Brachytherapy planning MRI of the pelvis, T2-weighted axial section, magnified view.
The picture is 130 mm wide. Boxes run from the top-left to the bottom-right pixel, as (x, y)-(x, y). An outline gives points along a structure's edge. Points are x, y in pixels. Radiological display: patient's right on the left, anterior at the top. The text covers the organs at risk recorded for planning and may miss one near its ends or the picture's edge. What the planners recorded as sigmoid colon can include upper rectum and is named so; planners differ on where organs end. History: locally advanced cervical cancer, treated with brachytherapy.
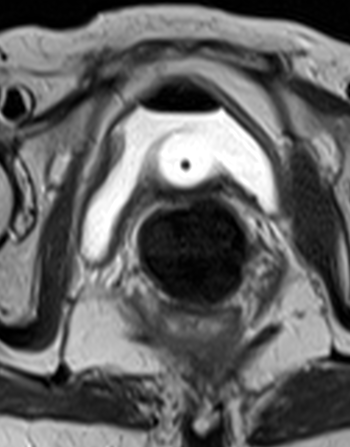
A gap of 28 mm separates the bladder from the rectum on this image.
The bladder lies at box (78, 75)-(280, 263).
The rectum lies at box (156, 306)-(241, 358).